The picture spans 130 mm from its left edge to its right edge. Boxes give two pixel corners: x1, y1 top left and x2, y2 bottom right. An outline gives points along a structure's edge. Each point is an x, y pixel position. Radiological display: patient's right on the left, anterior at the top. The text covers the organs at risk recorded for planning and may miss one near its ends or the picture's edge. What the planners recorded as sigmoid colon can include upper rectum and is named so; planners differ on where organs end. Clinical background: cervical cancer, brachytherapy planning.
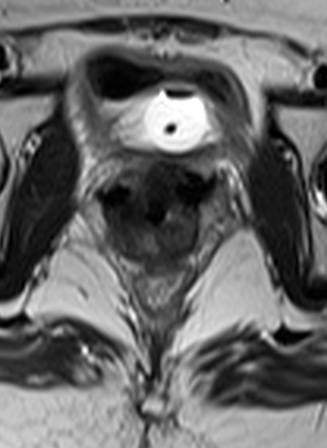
MRI of the female pelvis, axial T2-weighted image, magnified view.
Organs at risk on this image: the urinary bladder and the rectum. The urinary bladder is 7.0 x 4.8 cm in width and depth on this image. The rectum is 2.5 x 1.9 cm in width and depth here.
The urinary bladder occupies box x1=76 y1=44 x2=251 y2=163.
The rectum lies at box x1=132 y1=265 x2=194 y2=311.